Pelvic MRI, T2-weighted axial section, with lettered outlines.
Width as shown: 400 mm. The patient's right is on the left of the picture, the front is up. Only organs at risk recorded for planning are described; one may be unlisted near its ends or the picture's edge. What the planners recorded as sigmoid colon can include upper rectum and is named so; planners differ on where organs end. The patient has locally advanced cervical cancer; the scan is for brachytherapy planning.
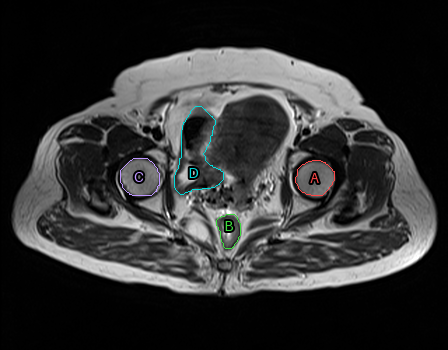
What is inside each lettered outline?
A: left femoral head
B: rectum
C: right femoral head
D: bladder
Level: about 0.5 cm cranial to the center of the femoral heads. The bladder measures 4.5 x 7.9 cm (width x depth).